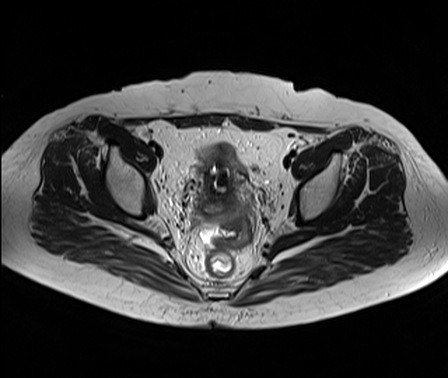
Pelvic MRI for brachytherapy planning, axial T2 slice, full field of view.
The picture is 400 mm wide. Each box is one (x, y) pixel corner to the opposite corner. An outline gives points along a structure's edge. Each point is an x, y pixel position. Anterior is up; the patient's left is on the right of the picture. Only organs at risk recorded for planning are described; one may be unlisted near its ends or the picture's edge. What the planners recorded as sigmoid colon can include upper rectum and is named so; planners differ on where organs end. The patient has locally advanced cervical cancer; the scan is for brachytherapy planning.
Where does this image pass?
Level: about 3.5 cm above the center of the femoral heads.
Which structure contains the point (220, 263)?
Upper rectum/sigmoid.
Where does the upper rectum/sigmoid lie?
The upper rectum/sigmoid is seen across the midline.
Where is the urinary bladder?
Box (251, 164) to (259, 173).
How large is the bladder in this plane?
The urinary bladder is 9 x 9 mm in width and depth on this image.